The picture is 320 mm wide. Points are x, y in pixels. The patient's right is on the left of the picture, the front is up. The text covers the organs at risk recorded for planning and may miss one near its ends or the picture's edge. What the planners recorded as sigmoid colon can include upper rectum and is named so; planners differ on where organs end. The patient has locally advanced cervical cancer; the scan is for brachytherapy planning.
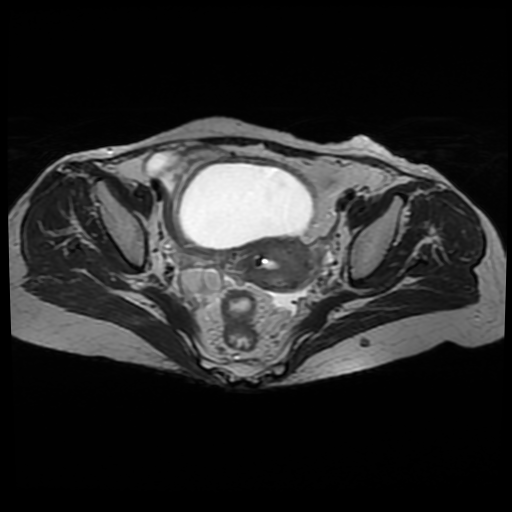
MRI of the female pelvis, axial T2 slice, full field of view.
This image is taken about 3.5 cm above the center of the femoral heads. This slice includes the urinary bladder and the upper rectum/sigmoid colon. The urinary bladder measures 88 x 57 mm (width x depth). The upper rectum/sigmoid colon is seen to the patient's right of the midline.
The urinary bladder lies at (226, 203).
The upper rectum/sigmoid colon lies at (238, 308).